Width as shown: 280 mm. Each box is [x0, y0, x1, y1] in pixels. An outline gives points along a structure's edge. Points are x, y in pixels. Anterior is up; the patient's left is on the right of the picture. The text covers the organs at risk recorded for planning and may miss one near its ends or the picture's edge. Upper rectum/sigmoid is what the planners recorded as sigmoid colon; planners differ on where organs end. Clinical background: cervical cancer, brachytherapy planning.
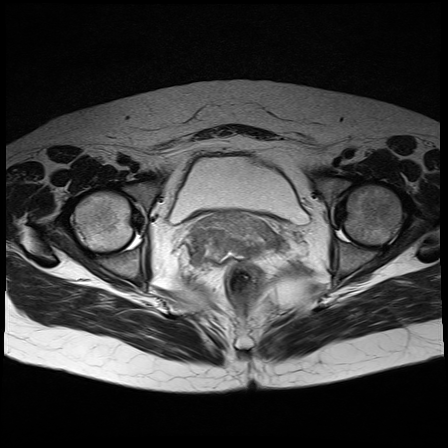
Pelvic MRI for brachytherapy planning, T2-weighted axial section, full field of view.
The slice passes near the center of the femoral heads. The bladder measures 91 x 47 mm (width x depth). The rectum is 26 x 29 mm in width and depth here.
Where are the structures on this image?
Bladder: outline 203,152 252,153 265,166 281,171 310,211 310,225 298,226 246,211 198,212 176,225 169,224 167,215 187,166.
Rectum: outline 236,265 253,265 267,277 262,295 243,310 234,308 226,295 227,280.
The right femoral head is seen at outline 99,191 121,195 126,200 131,213 130,240 111,251 88,247 75,225 78,203.
The left femoral head lies at outline 367,183 392,191 401,201 402,228 394,240 384,244 358,242 347,235 343,225 348,198.